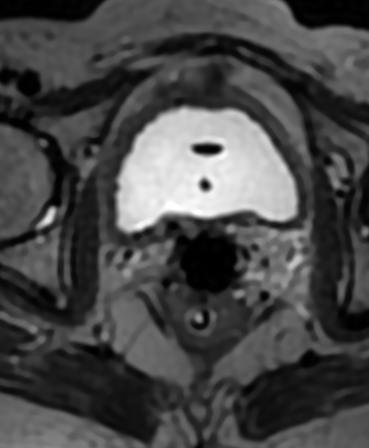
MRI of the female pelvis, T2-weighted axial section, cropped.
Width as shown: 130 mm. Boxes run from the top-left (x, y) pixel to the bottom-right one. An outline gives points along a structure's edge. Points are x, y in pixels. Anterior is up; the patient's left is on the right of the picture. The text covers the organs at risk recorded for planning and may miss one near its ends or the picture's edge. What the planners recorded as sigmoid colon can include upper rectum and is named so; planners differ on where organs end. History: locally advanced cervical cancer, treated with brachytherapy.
Organs at risk on this slice: the bladder and the rectum. The bladder measures 7.0 x 6.5 cm (width x depth). The bladder and the rectum lie 18 mm apart at their closest.
Bladder: box (106, 64) to (305, 247).
The rectum occupies box (164, 284) to (245, 349).